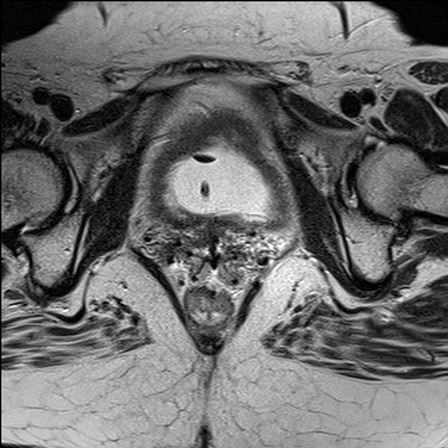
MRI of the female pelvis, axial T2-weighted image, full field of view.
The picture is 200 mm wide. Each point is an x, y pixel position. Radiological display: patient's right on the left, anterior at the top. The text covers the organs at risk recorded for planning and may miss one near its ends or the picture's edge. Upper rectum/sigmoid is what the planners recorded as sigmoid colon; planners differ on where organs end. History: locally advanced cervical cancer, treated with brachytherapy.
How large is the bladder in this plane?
The urinary bladder is 6.1 x 5.4 cm in width and depth on this image.
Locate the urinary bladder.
(214, 170).
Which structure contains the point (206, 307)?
Rectum.
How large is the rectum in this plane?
The rectum is 2.2 x 1.8 cm in width and depth here.
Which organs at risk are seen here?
This slice includes the urinary bladder and the rectum.